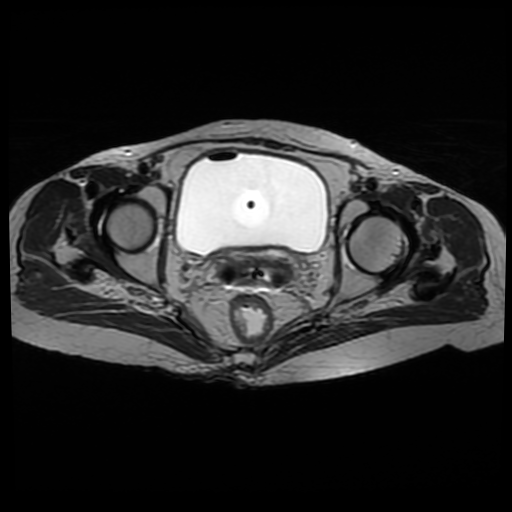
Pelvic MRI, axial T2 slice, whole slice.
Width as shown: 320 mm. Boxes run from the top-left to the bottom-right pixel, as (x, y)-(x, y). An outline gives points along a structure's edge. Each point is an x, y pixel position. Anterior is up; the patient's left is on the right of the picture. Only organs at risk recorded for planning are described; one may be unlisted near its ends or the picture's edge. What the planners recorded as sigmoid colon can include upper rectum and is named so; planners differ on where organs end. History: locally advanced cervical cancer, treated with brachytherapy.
Level: about 1 cm above the center of the femoral heads. Organs at risk on this image: the bladder, the rectum and both femoral heads. The rectum is 2.6 x 3.1 cm in width and depth here. The bladder and the rectum lie 29 mm apart at their closest.
[{"name": "bladder", "at": "outline (218, 147) (281, 152) (303, 159) (317, 170) (328, 189) (326, 237) (318, 251) (238, 247) (197, 257) (181, 249) (173, 234) (181, 178) (194, 158)"}, {"name": "rectum", "at": "outline (241, 294) (256, 294) (260, 296) (272, 311) (271, 328) (258, 342) (246, 342) (242, 340) (233, 324) (232, 302) (235, 297)"}, {"name": "right femoral head", "at": "outline (125, 203) (143, 205) (152, 215) (152, 231) (149, 238) (134, 249) (119, 246) (108, 233) (111, 211)"}, {"name": "left femoral head", "at": "outline (377, 214) (390, 219) (402, 230) (402, 246) (398, 256) (388, 265) (375, 271) (364, 271) (358, 267) (349, 253) (350, 240) (360, 220)"}]